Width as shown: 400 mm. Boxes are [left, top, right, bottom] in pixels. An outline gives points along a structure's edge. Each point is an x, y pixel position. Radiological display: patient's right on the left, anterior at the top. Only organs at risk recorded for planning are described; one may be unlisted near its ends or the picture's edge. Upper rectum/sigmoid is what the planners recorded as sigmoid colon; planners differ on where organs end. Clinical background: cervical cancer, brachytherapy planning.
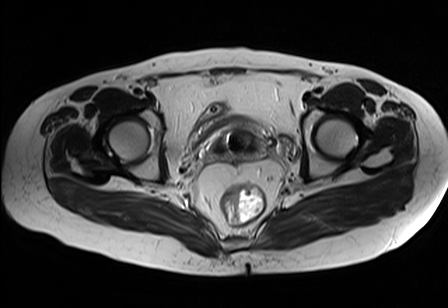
Pelvic MRI, axial T2-weighted image, full field of view.
This image is taken about 1 cm above the center of the femoral heads. The bladder appears as two separate parts on this slice.
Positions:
- Bladder (part 1): outline 234,114 251,115 255,119 255,121 252,123 247,123 245,122 235,122 234,123 227,123 226,125 219,126 207,136 206,136 196,147 192,144 192,142 195,137 203,129 205,129 216,119 223,118 228,115 233,115
- Bladder (part 2): outline 216,101 223,101 226,104 226,107 217,115 206,121 196,130 193,128 196,119 210,104
- Rectum: outline 233,184 240,184 242,186 255,185 262,191 265,196 265,209 254,223 231,226 220,209 221,203 220,198
- Right femoral head: outline 119,122 140,123 150,135 147,149 137,158 122,158 109,146 112,129
- Left femoral head: outline 329,118 342,118 356,130 356,143 346,154 325,153 315,143 317,128